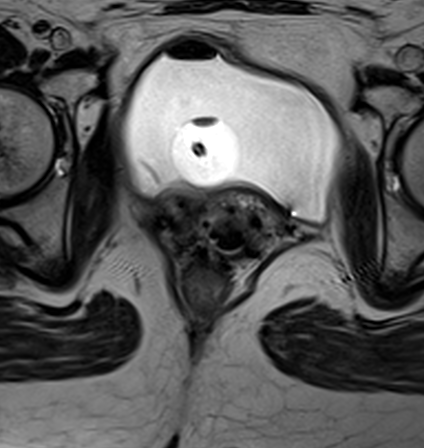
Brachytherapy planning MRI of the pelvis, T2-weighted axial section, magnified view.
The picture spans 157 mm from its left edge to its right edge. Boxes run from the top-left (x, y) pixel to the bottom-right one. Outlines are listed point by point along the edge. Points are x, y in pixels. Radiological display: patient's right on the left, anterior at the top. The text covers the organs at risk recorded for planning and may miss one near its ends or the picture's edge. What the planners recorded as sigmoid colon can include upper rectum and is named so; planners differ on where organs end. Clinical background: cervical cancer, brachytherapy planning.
The urinary bladder measures 84 x 74 mm (width x depth). The rectum is 20 x 24 mm in width and depth here.
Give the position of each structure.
The urinary bladder occupies outline 184,29 199,29 239,60 314,87 330,100 339,115 339,160 325,224 310,226 246,188 204,193 166,184 151,199 131,191 115,157 118,118 157,45.
The rectum occupies outline 199,250 208,252 215,261 228,261 235,270 235,277 226,288 222,301 210,312 195,310 186,301 182,290 186,263.